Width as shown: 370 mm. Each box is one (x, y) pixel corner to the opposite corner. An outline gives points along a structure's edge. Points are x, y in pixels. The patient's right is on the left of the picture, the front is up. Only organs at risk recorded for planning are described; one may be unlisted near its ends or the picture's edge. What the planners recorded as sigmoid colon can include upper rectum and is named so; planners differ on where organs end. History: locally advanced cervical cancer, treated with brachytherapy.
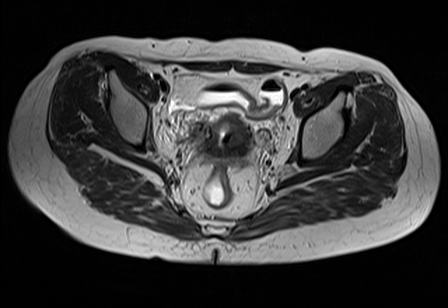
Pelvic MRI, axial T2-weighted image, whole slice.
The slice passes about 3 cm above the center of the femoral heads. This slice includes the rectum. The rectum is 2.3 x 3.8 cm in width and depth here.
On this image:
- Rectum: outline 220,163 224,164 228,174 230,199 223,206 214,207 205,199 203,189 213,167